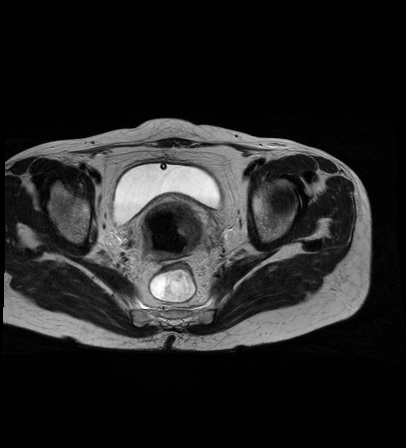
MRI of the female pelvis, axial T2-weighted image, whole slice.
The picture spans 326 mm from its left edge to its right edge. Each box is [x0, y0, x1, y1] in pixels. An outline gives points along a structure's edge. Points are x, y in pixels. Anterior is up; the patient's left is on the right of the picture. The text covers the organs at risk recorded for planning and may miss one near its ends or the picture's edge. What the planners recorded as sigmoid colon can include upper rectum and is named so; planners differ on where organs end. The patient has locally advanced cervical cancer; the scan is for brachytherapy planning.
Level: about 2 cm cranial to the center of the femoral heads. The bladder measures 9.1 x 5.3 cm (width x depth). The rectum is 3.9 x 3.2 cm in width and depth here.
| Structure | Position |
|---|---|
| bladder | box [111, 160, 223, 225] |
| rectum | box [148, 262, 195, 301] |
| left femoral head | box [272, 190, 293, 211] |